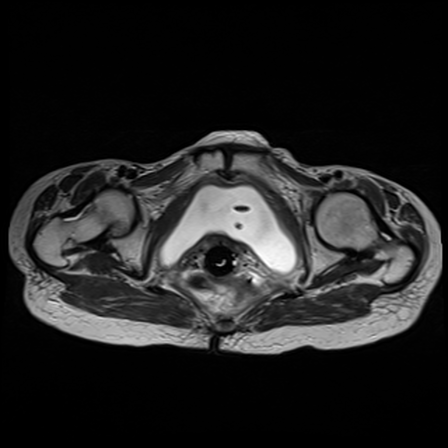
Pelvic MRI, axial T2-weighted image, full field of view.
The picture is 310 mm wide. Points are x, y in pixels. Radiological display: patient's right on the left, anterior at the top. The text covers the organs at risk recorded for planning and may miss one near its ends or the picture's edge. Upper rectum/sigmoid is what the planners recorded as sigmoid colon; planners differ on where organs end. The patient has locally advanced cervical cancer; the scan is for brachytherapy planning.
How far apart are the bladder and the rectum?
The bladder and the rectum lie 14 mm apart at their closest.
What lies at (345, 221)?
Left femoral head.
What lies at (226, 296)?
Rectum.
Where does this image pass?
This image is taken about 1 cm below the center of the femoral heads.
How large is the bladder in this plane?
The bladder is 9.6 x 6.3 cm in width and depth on this image.
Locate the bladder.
(240, 212).